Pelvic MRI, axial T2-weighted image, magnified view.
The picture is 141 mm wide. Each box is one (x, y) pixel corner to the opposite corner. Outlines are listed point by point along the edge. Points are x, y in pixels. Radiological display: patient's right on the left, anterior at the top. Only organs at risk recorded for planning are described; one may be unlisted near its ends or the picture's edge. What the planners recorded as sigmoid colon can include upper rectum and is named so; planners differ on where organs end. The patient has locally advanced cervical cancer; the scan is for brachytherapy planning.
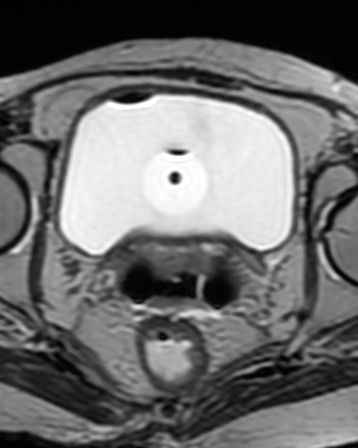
Organs at risk on this slice: the urinary bladder and the rectum.
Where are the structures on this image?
The urinary bladder is seen at box (57, 84) to (295, 255).
The rectum lies at box (139, 317) to (209, 394).